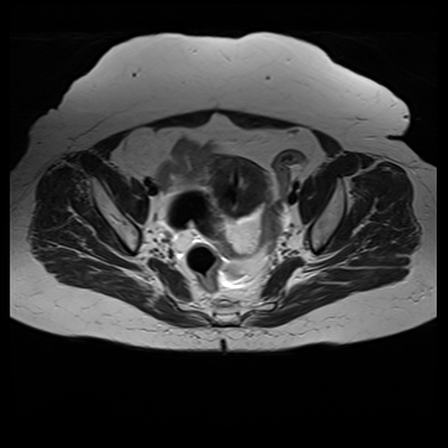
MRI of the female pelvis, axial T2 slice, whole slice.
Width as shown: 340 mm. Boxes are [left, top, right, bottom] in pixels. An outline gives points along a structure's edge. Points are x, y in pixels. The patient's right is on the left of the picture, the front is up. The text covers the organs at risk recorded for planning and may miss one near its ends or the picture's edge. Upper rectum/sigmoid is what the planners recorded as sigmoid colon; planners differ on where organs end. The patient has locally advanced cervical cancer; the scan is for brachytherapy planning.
Level: about 5 cm above the center of the femoral heads. Organs at risk on this slice: the upper rectum/sigmoid. The upper rectum/sigmoid lies to the patient's right of the midline.
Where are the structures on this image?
Upper rectum/sigmoid: box [185, 242, 222, 292].